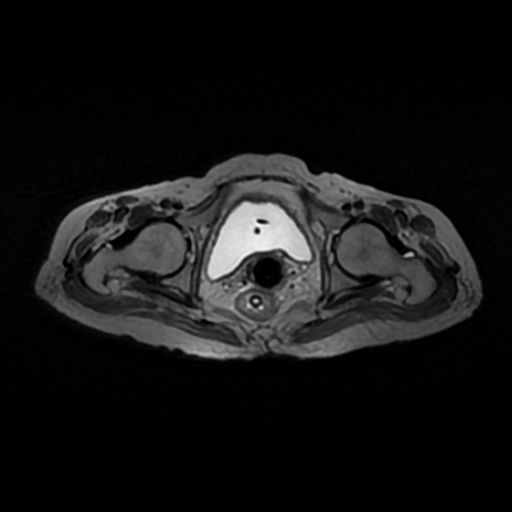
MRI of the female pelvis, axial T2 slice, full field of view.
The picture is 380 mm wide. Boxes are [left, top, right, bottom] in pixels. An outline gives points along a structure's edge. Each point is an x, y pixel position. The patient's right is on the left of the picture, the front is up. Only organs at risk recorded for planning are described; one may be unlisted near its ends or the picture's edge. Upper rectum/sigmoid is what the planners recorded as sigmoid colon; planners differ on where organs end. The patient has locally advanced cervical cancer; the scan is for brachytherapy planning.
Level: about 1 cm below the center of the femoral heads. The rectum is 33 x 22 mm in width and depth here.
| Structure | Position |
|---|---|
| urinary bladder | outline 251,194 278,199 307,232 313,255 310,261 300,262 283,251 253,253 227,275 219,280 210,280 207,271 217,227 237,201 |
| rectum | outline 252,290 257,292 270,292 279,300 280,305 271,317 267,319 259,319 250,316 237,308 237,299 243,293 |